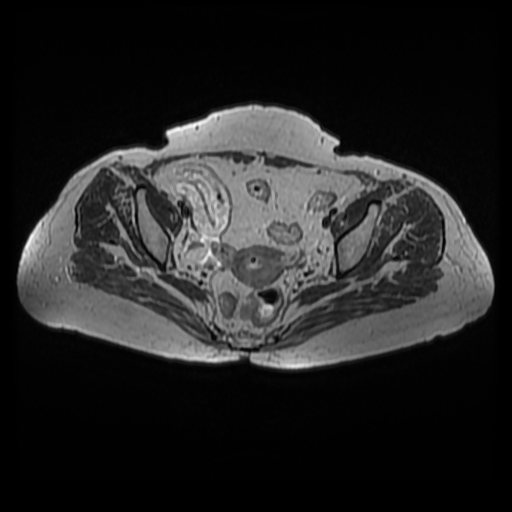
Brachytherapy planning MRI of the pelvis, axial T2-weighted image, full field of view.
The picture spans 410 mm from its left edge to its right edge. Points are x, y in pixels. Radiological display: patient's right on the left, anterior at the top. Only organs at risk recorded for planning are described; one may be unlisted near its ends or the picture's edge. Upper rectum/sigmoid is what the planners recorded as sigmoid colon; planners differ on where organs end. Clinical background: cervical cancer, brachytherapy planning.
Level: about 3.5 cm cranial to the center of the femoral heads. This slice includes the upper rectum/sigmoid colon. The upper rectum/sigmoid colon appears as two separate parts on this slice.
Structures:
- Upper rectum/sigmoid colon (part 1): (227, 302)
- Upper rectum/sigmoid colon (part 2): (265, 302)